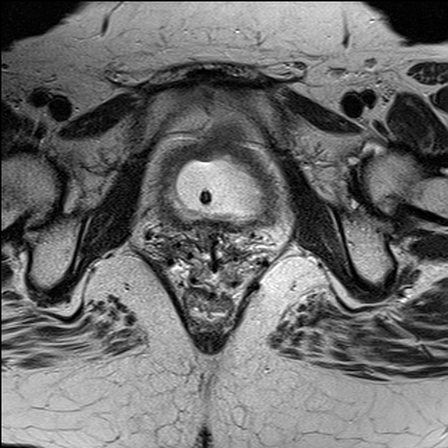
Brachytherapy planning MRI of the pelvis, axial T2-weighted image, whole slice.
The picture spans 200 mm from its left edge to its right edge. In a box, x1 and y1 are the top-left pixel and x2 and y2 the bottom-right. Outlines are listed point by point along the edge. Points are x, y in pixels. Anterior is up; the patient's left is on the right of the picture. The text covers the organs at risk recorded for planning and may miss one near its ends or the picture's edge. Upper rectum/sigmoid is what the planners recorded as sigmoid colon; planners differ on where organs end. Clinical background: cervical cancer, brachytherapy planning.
The slice passes about 2 cm below the center of the femoral heads. The bladder is 50 x 48 mm in width and depth on this image. The rectum measures 22 x 18 mm (width x depth).
Positions:
- Bladder: outline 228,121 238,122 247,151 272,181 266,214 240,226 168,217 161,207 168,156 181,146 200,144
- Rectum: outline 199,287 206,289 216,297 230,297 231,310 224,321 216,325 202,325 189,318 184,300 189,290